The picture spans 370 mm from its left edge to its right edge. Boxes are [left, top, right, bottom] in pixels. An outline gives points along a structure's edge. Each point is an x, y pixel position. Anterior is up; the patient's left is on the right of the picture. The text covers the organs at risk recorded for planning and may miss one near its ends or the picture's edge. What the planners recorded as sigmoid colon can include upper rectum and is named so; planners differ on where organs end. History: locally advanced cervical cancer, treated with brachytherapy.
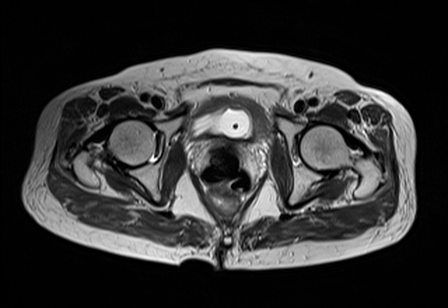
MRI of the female pelvis, axial T2-weighted image, whole slice.
Level: near the widest part of the femoral heads. Organs at risk on this image: the urinary bladder and the rectum. The urinary bladder is 82 x 39 mm in width and depth on this image. A gap of 42 mm separates the urinary bladder from the rectum on this image.
The urinary bladder occupies outline 213,95 227,95 230,98 252,98 263,108 269,122 269,130 263,135 256,135 252,140 237,140 226,136 213,136 199,140 174,142 171,137 189,121 196,109.
Rectum: outline 210,189 216,189 231,196 238,196 241,199 238,207 228,214 220,213 209,199 207,192.